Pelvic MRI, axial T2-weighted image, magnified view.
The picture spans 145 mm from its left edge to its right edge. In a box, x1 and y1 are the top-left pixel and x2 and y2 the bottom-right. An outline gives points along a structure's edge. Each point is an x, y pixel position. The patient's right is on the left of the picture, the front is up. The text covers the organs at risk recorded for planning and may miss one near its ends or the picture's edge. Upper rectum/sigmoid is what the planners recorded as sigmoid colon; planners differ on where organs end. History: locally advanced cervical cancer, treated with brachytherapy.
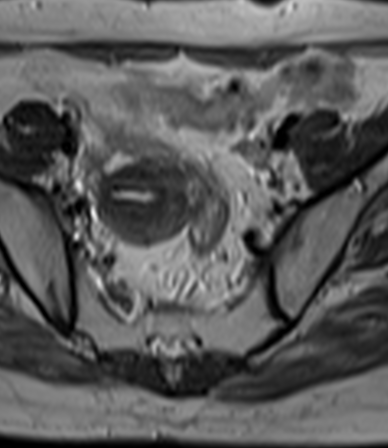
The upper rectum/sigmoid colon is seen to the patient's left of the midline.
Positions:
- Upper rectum/sigmoid colon: outline 209,200 216,200 226,209 226,219 216,239 209,245 200,245 190,235 190,226